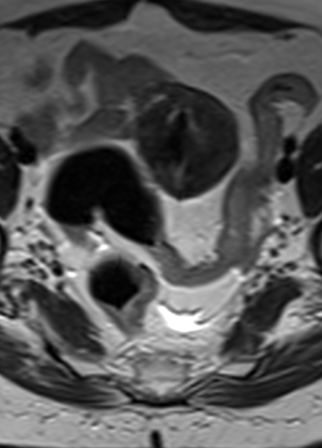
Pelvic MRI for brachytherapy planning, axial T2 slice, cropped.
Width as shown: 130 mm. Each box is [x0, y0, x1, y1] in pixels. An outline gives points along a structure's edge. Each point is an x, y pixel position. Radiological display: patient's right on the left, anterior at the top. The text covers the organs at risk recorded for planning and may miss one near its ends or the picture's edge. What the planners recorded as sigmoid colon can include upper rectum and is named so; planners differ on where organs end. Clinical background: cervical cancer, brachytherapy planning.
Organs at risk on this slice: the upper rectum/sigmoid. The upper rectum/sigmoid lies to the patient's right of the midline.
The upper rectum/sigmoid is seen at outline 109,254 119,254 127,264 146,267 154,275 154,298 146,306 143,325 135,333 125,333 88,296 90,269 101,256.